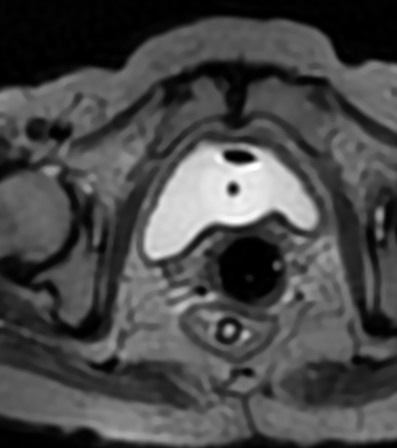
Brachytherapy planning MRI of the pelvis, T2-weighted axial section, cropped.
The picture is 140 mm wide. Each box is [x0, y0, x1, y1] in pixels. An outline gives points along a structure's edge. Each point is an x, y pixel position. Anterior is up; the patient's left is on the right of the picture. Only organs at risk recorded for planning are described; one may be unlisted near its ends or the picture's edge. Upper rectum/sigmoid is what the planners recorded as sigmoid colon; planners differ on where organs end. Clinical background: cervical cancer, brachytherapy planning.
Organs at risk on this slice: the urinary bladder and the rectum. A gap of 18 mm separates the urinary bladder from the rectum on this image.
Urinary bladder: box [139, 137, 320, 259].
The rectum lies at box [181, 300, 276, 360].